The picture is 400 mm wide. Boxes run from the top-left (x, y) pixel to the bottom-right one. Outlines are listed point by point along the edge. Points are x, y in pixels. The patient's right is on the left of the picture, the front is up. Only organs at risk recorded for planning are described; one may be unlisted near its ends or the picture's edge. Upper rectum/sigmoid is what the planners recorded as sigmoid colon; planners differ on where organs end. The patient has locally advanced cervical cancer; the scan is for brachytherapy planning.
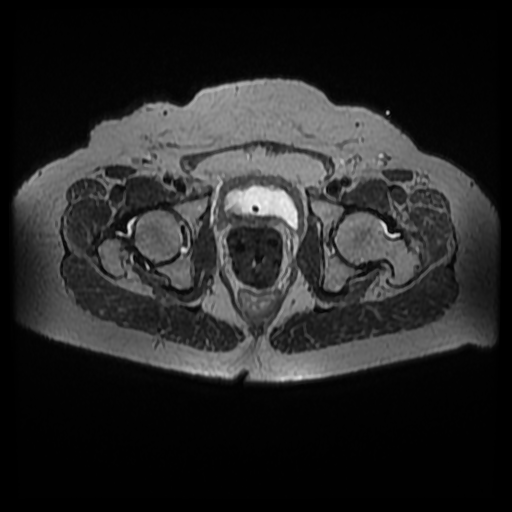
Brachytherapy planning MRI of the pelvis, T2-weighted axial section, whole slice.
Level: about 1 cm below the center of the femoral heads. The bladder measures 7.0 x 4.5 cm (width x depth). A gap of 48 mm separates the bladder from the rectum on this image.
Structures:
- Bladder: outline 252,175 281,177 299,192 303,201 302,229 299,232 278,218 226,220 220,227 214,224 214,212 222,189 234,179
- Rectum: outline 240,288 255,294 277,290 280,293 279,303 269,316 262,319 250,319 244,314 237,297 237,291